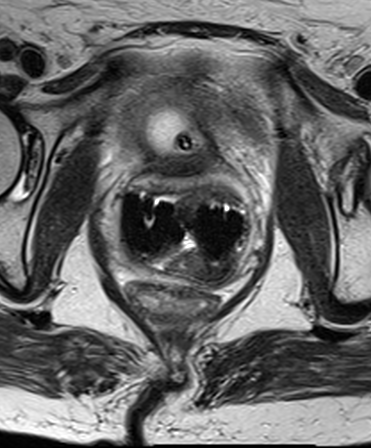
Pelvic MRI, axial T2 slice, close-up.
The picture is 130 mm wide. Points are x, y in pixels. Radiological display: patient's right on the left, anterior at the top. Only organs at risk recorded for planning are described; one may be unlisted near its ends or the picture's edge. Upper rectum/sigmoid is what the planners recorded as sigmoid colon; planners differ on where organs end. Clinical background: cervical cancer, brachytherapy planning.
The bladder is 5.1 x 2.8 cm in width and depth on this image. A gap of 44 mm separates the bladder from the rectum on this image.
Bladder: (166, 120).
Rectum: (175, 302).